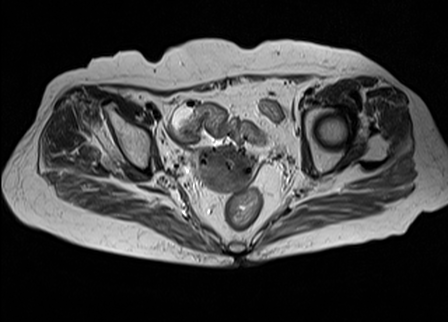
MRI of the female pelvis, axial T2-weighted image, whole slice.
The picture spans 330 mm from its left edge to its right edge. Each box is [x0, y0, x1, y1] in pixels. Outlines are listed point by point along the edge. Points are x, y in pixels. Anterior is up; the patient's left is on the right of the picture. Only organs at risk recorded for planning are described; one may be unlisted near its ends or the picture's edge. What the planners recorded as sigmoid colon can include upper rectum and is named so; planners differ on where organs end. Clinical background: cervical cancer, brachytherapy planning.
The slice passes about 1.5 cm cranial to the center of the femoral heads. Organs at risk on this image: the rectum and the left femoral head.
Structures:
- Rectum: outline 248,186 252,186 261,193 259,210 245,228 234,230 224,217 224,209 228,200 237,192
- Left femoral head: outline 328,116 336,116 345,125 345,139 339,144 326,144 321,139 321,122